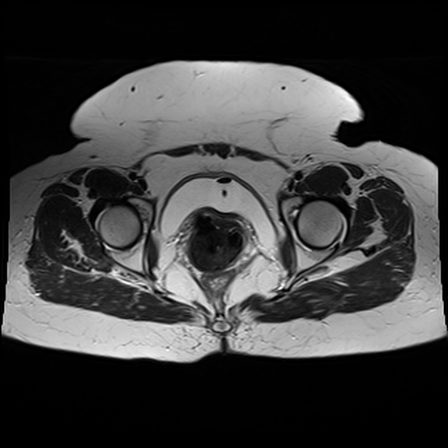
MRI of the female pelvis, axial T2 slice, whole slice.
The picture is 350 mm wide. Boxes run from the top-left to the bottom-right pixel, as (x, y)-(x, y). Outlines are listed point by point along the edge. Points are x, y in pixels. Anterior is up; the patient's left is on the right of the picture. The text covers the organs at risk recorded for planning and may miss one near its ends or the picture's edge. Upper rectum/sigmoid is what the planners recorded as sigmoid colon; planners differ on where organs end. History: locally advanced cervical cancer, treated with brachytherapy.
This image is taken about 1 cm above the center of the femoral heads. This slice includes the urinary bladder, the rectum and both femoral heads. The urinary bladder measures 92 x 62 mm (width x depth). The rectum is 26 x 21 mm in width and depth here.
On this image:
- Urinary bladder: box (160, 171)-(276, 250)
- Rectum: box (202, 269)-(234, 294)
- Right femoral head: box (101, 207)-(138, 247)
- Left femoral head: box (300, 202)-(339, 245)